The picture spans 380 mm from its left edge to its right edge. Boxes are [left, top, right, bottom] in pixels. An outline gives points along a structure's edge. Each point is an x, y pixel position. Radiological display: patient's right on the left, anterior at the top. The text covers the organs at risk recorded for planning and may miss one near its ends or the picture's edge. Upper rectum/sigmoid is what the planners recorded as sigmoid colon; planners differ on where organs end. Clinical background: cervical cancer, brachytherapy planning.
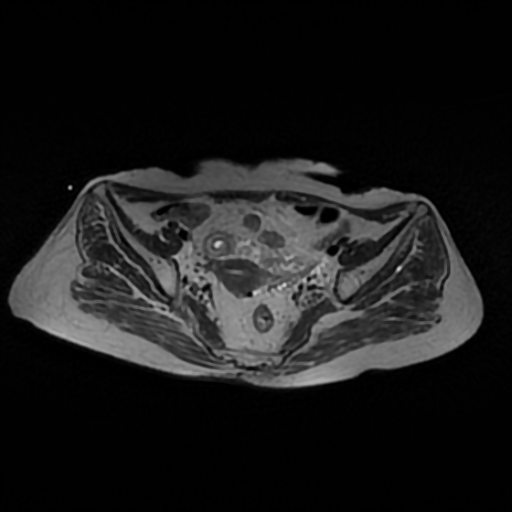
Pelvic MRI for brachytherapy planning, T2-weighted axial section, whole slice.
The slice passes about 4.5 cm cranial to the center of the femoral heads. The rectum is 1.4 x 2.0 cm in width and depth here.
The rectum lies at outline 261,305 268,308 272,318 270,328 265,331 259,329 254,322 254,314.